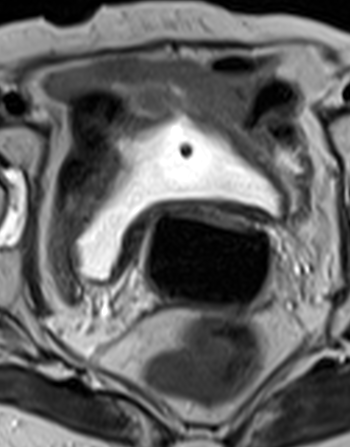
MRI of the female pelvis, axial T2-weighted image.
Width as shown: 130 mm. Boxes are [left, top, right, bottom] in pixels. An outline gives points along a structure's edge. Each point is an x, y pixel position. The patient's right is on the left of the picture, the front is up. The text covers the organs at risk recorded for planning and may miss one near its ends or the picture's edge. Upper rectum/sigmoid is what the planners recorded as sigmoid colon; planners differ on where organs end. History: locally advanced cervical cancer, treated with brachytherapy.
The rectum is 4.0 x 3.0 cm in width and depth here. The urinary bladder and the rectum lie 32 mm apart at their closest.
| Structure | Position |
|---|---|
| urinary bladder | outline 174,112 204,118 240,140 282,185 282,207 263,212 226,199 160,199 115,277 107,282 76,279 70,251 109,182 109,135 123,121 |
| rectum | box [150, 317, 258, 397] |